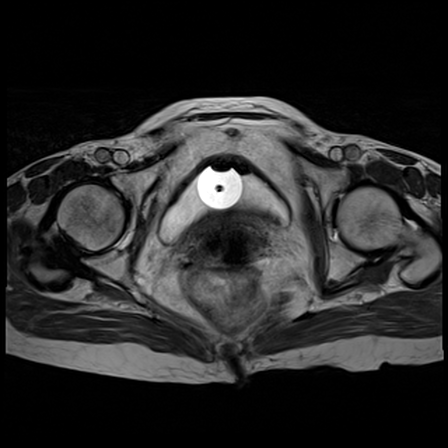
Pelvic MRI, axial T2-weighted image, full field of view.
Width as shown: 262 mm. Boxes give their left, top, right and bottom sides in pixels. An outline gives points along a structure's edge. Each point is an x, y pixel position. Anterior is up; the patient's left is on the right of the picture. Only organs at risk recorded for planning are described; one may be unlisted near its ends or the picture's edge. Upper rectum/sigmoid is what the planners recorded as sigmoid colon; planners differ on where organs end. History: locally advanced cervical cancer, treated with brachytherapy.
This image is taken about 0.5 cm caudal to the center of the femoral heads. Organs at risk on this image: the bladder, the rectum and the right femoral head. The rectum is 45 x 36 mm in width and depth here. The bladder and the rectum lie 22 mm apart at their closest.
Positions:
- Bladder: box left=160, top=153, right=290, bottom=244
- Rectum: box left=190, top=269, right=266, bottom=329
- Right femoral head: box left=57, top=185, right=121, bottom=247